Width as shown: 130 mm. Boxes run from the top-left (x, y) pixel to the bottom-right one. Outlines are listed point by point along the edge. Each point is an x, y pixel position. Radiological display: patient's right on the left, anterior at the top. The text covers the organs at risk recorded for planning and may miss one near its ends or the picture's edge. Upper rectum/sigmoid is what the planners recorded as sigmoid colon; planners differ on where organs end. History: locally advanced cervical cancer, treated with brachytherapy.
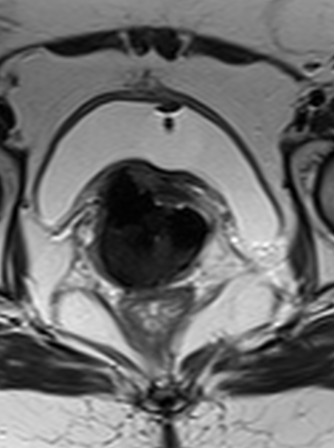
Pelvic MRI, T2-weighted axial section, magnified view.
Organs at risk on this image: the bladder and the rectum. The bladder is 9.7 x 6.3 cm in width and depth on this image. The rectum measures 2.7 x 2.4 cm (width x depth). A gap of 30 mm separates the bladder from the rectum on this image.
[{"name": "bladder", "at": "outline 133,88 170,88 223,113 259,167 279,212 279,231 268,245 248,243 206,181 144,158 102,167 57,226 40,226 32,184 63,119 94,94"}, {"name": "rectum", "at": "outline 178,285 186,288 189,302 167,341 153,344 147,341 127,318 125,318 122,304 125,299 130,296 139,296 141,293 164,293"}]